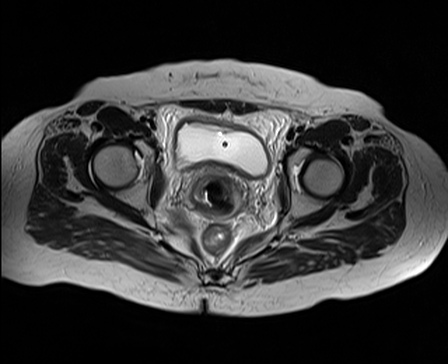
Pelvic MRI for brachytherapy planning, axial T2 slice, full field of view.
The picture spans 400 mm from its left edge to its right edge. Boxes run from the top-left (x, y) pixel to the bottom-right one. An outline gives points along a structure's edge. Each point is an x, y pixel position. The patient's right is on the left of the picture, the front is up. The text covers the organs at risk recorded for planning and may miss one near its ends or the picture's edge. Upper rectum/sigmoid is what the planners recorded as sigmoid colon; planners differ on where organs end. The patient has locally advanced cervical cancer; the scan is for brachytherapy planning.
Level: about 1 cm cranial to the center of the femoral heads. The rectum is 2.8 x 3.0 cm in width and depth here.
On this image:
- Urinary bladder: box (174, 118) to (269, 178)
- Rectum: box (202, 223) to (231, 255)
- Right femoral head: box (95, 146) to (136, 185)
- Left femoral head: box (304, 158) to (341, 195)